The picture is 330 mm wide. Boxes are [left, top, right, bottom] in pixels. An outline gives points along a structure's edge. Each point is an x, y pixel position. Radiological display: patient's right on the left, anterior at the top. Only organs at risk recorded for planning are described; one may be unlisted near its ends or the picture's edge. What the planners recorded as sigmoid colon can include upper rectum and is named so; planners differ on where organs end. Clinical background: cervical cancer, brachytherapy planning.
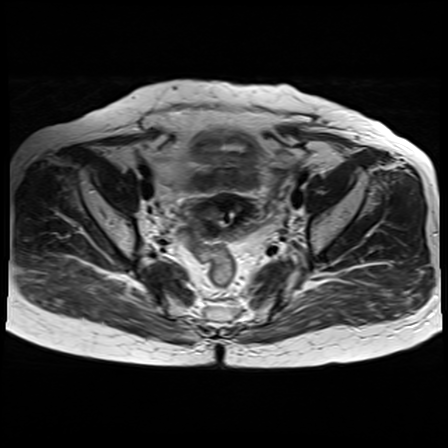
Brachytherapy planning MRI of the pelvis, T2-weighted axial section, full field of view.
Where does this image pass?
This image is taken about 4.5 cm cranial to the center of the femoral heads.
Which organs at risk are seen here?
This slice includes the urinary bladder and the upper rectum/sigmoid colon.
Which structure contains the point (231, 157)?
Urinary bladder.
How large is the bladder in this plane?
The urinary bladder measures 55 x 48 mm (width x depth).
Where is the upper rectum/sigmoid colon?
Box [178, 227, 236, 283].